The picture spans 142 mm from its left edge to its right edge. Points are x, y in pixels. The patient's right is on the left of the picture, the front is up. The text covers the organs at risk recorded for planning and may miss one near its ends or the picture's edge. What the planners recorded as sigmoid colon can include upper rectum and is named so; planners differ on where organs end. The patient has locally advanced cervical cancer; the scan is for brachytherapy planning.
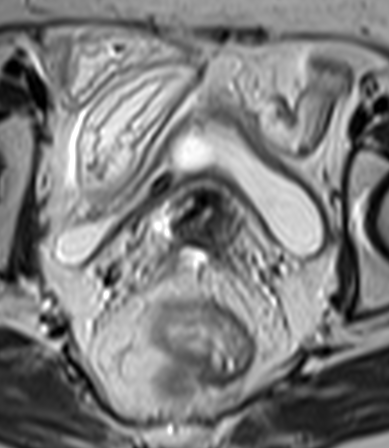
Brachytherapy planning MRI of the pelvis, axial T2-weighted image, cropped.
Organs at risk on this slice: the bladder and the rectum. The rectum is 37 x 35 mm in width and depth here.
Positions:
- Bladder: (210, 138)
- Rectum: (206, 346)